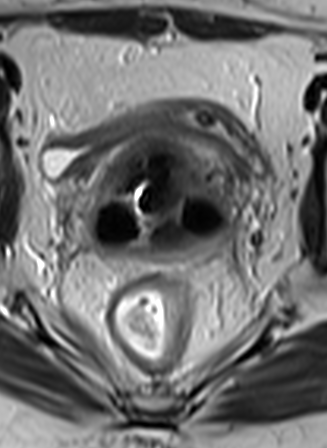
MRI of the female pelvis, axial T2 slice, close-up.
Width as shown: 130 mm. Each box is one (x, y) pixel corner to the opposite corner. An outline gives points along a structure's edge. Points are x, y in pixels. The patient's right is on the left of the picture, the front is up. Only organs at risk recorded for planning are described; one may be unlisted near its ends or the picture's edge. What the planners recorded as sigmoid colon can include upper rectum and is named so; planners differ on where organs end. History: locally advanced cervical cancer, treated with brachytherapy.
The bladder is 92 x 34 mm in width and depth on this image. The rectum is 36 x 41 mm in width and depth here.
Bladder: outline 171,99 203,99 215,105 228,105 253,130 269,168 262,174 244,174 222,149 196,133 174,127 152,127 133,133 89,159 64,181 51,181 39,168 39,152 48,140 74,130 89,130 140,102.
The rectum is seen at box (107, 274) to (197, 377).